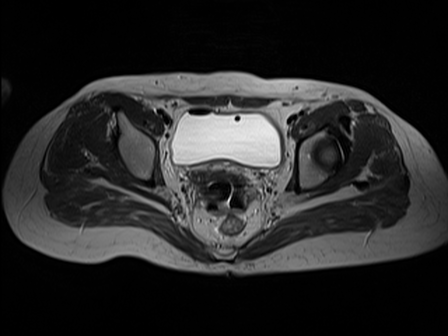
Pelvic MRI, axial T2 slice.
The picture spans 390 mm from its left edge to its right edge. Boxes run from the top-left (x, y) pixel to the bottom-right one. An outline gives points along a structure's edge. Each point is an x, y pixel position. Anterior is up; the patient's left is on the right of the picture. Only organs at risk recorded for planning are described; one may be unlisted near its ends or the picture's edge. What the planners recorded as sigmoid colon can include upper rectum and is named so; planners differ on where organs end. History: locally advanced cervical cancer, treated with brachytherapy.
The slice passes about 2.5 cm cranial to the center of the femoral heads. The rectum measures 21 x 18 mm (width x depth).
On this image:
- Urinary bladder: box (169, 108) to (283, 168)
- Rectum: box (221, 214) to (244, 234)
- Left femoral head: box (314, 139) to (341, 167)